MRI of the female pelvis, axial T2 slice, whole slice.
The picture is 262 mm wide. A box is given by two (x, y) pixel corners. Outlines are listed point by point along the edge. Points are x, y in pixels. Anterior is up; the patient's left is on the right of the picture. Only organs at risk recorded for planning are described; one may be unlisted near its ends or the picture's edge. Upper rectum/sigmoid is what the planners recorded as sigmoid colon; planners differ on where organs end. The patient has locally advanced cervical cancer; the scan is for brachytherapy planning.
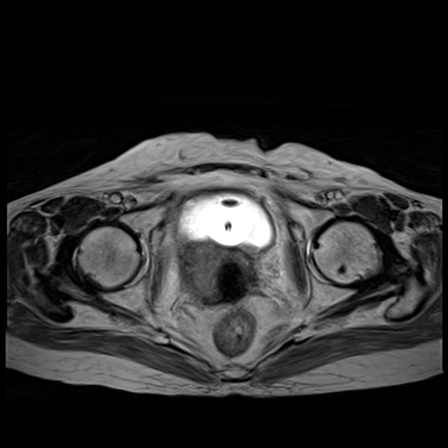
Level: near the center of the femoral heads. Organs at risk on this slice: the urinary bladder, the rectum and both femoral heads. The urinary bladder is 5.6 x 3.8 cm in width and depth on this image. A gap of 33 mm separates the urinary bladder from the rectum on this image. On this section the femoral heads are 4.0 cm (right) and 4.1 cm (left) across.
The urinary bladder lies at box (176, 189)-(271, 254).
Rectum: box (211, 309)-(255, 359).
The right femoral head lies at box (76, 225)-(138, 289).
The left femoral head occupies box (314, 221)-(378, 282).